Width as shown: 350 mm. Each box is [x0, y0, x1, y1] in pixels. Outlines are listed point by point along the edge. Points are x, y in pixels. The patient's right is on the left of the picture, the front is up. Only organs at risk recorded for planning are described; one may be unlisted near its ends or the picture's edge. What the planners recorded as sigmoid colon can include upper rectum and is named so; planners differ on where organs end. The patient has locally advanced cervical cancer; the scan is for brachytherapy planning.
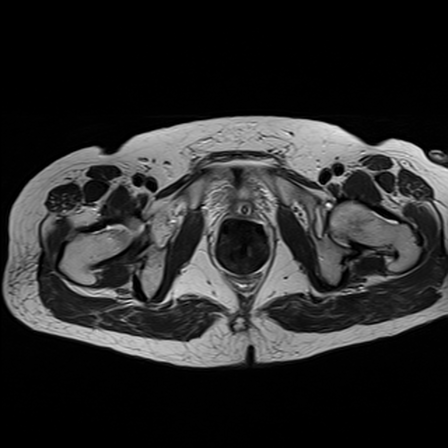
Brachytherapy planning MRI of the pelvis, T2-weighted axial section, whole slice.
Level: about 1.5 cm below the center of the femoral heads. This slice includes the bladder and the rectum. The bladder measures 18 x 13 mm (width x depth).
The bladder occupies outline 241,184 245,184 251,189 251,196 248,199 234,199 230,195 230,192.
The rectum occupies outline 226,273 231,277 251,277 259,273 261,276 249,290 241,290 224,275.